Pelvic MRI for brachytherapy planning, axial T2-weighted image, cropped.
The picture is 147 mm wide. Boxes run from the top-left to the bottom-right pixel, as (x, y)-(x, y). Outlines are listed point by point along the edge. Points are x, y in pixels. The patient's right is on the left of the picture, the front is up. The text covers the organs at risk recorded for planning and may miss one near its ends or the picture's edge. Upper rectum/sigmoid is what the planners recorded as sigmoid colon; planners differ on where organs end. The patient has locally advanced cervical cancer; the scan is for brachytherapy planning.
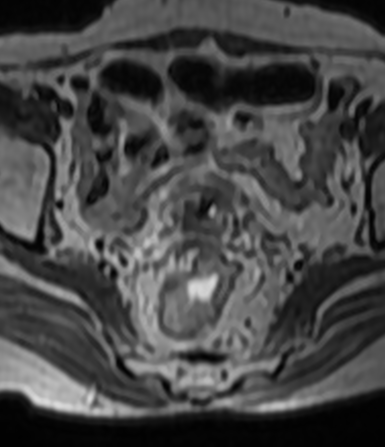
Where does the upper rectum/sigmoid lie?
The upper rectum/sigmoid lies across the midline.
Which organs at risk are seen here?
Organs at risk on this image: the urinary bladder and the upper rectum/sigmoid.
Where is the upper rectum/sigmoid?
Outline (194, 239) (223, 245) (231, 260) (241, 262) (243, 276) (229, 292) (215, 321) (198, 329) (170, 335) (156, 325) (154, 305) (164, 286) (192, 272) (196, 256) (188, 245).
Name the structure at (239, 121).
Urinary bladder.
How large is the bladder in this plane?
The urinary bladder measures 16 x 11 mm (width x depth).